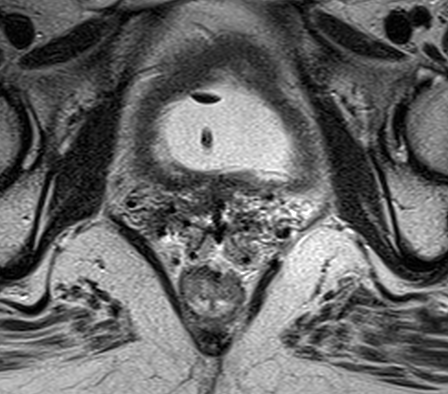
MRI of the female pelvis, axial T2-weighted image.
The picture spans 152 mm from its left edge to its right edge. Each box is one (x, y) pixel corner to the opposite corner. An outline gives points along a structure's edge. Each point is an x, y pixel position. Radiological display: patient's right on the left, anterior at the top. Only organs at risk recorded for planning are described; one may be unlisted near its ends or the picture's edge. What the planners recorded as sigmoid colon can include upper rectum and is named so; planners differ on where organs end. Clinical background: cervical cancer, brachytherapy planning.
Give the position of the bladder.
Box (136, 31) to (314, 188).
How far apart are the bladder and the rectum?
The bladder and the rectum lie 29 mm apart at their closest.
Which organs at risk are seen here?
Organs at risk on this image: the bladder and the rectum.
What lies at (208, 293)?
Rectum.
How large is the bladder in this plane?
The bladder is 6.1 x 5.4 cm in width and depth on this image.